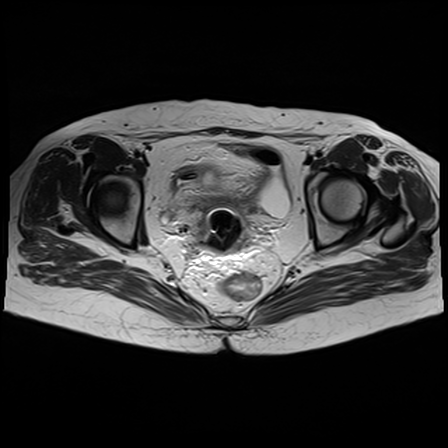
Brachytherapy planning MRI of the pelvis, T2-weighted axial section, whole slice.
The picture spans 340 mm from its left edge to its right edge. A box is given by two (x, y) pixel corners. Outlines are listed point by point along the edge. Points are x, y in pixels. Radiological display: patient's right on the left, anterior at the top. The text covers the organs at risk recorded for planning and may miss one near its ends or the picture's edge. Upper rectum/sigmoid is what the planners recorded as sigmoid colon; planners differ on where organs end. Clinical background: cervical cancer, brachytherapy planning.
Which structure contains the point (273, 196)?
Urinary bladder.
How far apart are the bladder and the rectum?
The urinary bladder and the rectum lie 45 mm apart at their closest.
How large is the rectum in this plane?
The rectum is 30 x 23 mm in width and depth here.
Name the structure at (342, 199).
Left femoral head.
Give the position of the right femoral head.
Outline (112, 189) (122, 193) (122, 202) (118, 206) (111, 206) (105, 200) (107, 195).
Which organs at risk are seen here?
This slice includes the urinary bladder, the rectum and both femoral heads.